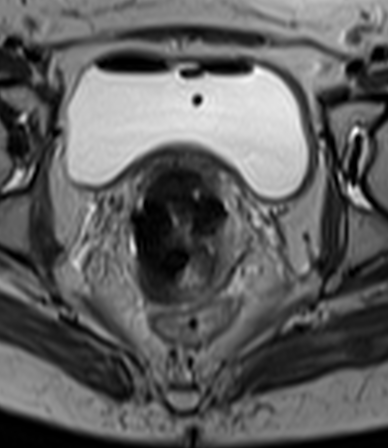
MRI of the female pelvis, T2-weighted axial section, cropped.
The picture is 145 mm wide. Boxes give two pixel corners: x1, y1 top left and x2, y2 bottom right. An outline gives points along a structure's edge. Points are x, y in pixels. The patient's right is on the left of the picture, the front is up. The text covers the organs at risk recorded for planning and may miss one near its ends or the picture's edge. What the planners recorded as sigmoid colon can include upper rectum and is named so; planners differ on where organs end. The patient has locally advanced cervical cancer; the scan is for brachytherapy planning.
The bladder is 9.5 x 5.5 cm in width and depth on this image. The bladder and the rectum lie 39 mm apart at their closest.
[{"name": "bladder", "at": "outline 109,53 167,60 239,56 291,73 307,92 314,122 307,187 297,196 265,196 213,151 193,144 128,161 102,187 69,180 63,174 69,99 76,79"}, {"name": "rectum", "at": "outline 219,294 226,294 232,301 235,314 206,343 177,343 154,327 154,320 161,314 209,304"}]